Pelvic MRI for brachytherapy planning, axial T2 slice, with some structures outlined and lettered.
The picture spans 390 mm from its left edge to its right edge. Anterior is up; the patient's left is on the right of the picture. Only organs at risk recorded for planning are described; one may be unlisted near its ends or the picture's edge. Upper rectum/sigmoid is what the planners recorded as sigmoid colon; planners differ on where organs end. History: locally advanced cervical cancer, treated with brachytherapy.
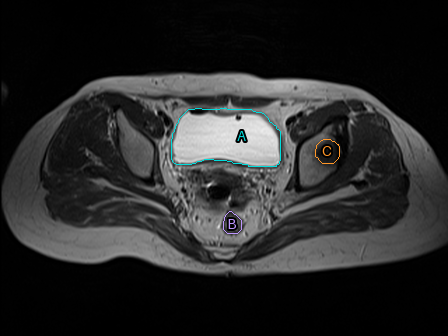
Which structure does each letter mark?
A: urinary bladder
B: rectum
C: left femoral head
The slice passes about 2.5 cm above the center of the femoral heads. The urinary bladder is 96 x 51 mm in width and depth on this image.